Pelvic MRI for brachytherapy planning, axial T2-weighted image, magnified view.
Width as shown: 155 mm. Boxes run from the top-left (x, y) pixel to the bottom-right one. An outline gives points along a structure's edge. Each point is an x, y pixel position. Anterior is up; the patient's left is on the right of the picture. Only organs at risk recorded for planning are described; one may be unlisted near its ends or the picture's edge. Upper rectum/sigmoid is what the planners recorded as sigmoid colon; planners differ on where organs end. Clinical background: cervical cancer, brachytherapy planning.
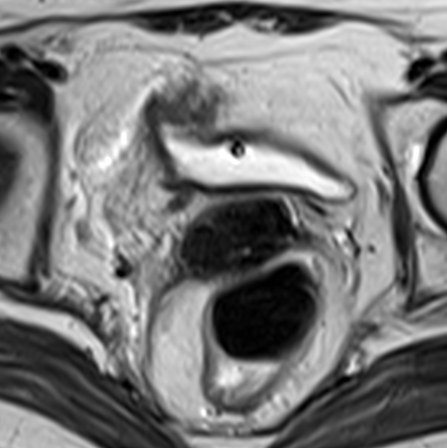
The rectum is 4.1 x 5.3 cm in width and depth here.
The bladder lies at outline 185,72 207,78 226,98 226,107 220,114 220,127 226,133 265,133 281,140 300,156 345,175 355,191 349,197 320,197 288,185 204,188 185,181 178,188 168,188 159,175 146,98 156,88 172,85.
Rectum: box (203, 261) to (321, 414).